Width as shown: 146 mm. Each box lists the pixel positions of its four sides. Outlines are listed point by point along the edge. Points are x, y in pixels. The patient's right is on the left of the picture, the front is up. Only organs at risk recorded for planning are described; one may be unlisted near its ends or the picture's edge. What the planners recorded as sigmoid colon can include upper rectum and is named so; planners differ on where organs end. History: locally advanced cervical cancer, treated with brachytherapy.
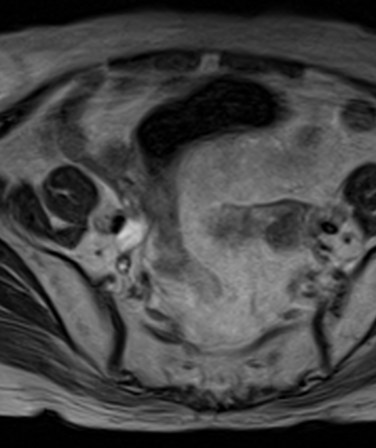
Pelvic MRI for brachytherapy planning, axial T2 slice, magnified view.
The upper rectum/sigmoid colon is seen across the midline.
Upper rectum/sigmoid colon: box left=57, top=68, right=293, bottom=301.